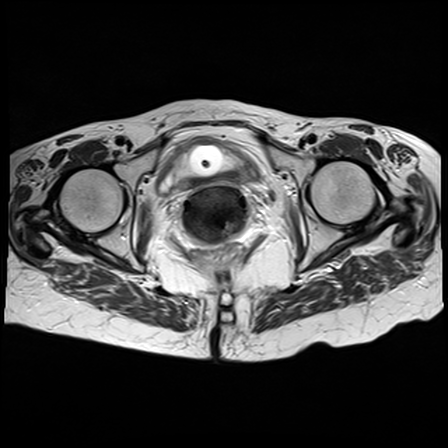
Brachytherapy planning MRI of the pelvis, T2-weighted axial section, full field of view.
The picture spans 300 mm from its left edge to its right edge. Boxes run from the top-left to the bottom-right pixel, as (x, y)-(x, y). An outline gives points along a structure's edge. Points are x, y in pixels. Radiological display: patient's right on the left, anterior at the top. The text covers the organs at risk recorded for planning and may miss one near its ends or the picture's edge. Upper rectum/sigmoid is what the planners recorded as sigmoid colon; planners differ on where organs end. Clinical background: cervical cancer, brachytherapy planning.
This image is taken near the center of the femoral heads. The urinary bladder is 70 x 41 mm in width and depth on this image. The rectum is 38 x 28 mm in width and depth here. The urinary bladder and the rectum lie 39 mm apart at their closest. On this section the femoral heads are 44 mm (right) and 45 mm (left) across.
Positions:
- Urinary bladder: box (154, 136)-(258, 196)
- Rectum: box (189, 242)-(245, 283)
- Right femoral head: box (60, 168)-(122, 231)
- Left femoral head: box (311, 161)-(373, 224)